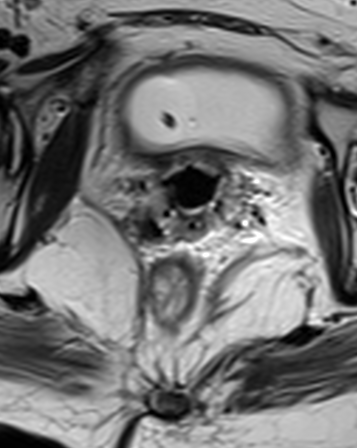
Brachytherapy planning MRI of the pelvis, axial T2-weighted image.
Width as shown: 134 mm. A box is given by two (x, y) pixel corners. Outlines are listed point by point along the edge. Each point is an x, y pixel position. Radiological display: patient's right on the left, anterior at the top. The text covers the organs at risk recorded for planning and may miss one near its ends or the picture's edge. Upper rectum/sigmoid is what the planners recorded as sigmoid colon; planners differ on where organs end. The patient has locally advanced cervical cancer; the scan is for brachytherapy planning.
The rectum is 18 x 26 mm in width and depth here. The urinary bladder and the rectum lie 38 mm apart at their closest.
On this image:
- Urinary bladder: box (119, 56)-(298, 166)
- Rectum: box (150, 257)-(197, 324)